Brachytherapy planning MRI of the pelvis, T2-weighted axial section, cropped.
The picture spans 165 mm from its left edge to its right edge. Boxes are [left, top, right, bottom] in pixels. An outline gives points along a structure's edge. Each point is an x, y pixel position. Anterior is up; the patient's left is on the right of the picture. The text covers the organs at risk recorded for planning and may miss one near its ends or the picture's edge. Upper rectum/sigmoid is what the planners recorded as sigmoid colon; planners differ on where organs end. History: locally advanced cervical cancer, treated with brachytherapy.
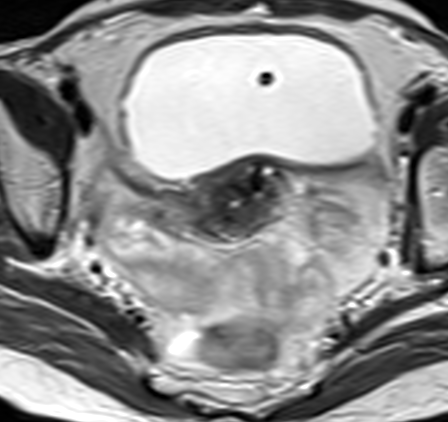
Organs at risk on this image: the urinary bladder and the upper rectum/sigmoid colon. The upper rectum/sigmoid colon is seen across the midline. The upper rectum/sigmoid colon comes within 6 mm of the urinary bladder.
On this image:
- Urinary bladder: box [115, 25, 376, 178]
- Upper rectum/sigmoid colon: box [103, 184, 360, 374]